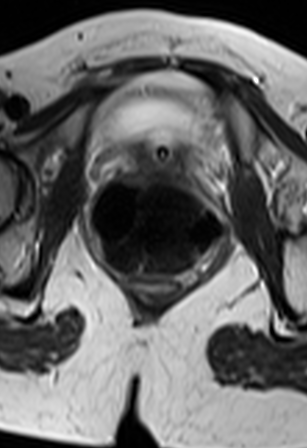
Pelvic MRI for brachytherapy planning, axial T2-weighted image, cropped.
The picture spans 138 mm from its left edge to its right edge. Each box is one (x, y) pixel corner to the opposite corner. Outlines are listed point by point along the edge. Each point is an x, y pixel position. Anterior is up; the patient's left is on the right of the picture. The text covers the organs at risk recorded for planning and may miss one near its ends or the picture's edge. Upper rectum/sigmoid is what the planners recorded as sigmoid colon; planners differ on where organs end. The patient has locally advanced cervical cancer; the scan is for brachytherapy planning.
The rectum measures 2.4 x 1.6 cm (width x depth).
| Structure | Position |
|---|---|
| urinary bladder | box (103, 89) to (193, 141) |
| rectum | box (128, 278) to (180, 313) |